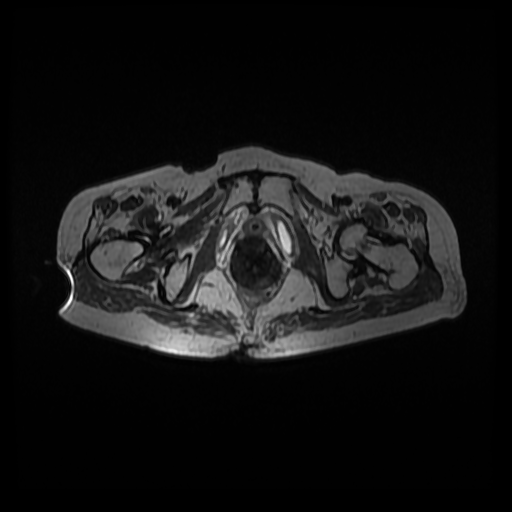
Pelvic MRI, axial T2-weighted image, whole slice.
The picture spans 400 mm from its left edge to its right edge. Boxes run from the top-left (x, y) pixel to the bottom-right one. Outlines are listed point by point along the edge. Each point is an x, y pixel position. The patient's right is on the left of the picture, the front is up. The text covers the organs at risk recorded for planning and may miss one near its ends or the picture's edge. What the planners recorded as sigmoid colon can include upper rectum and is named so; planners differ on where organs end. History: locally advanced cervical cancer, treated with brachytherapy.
Level: about 2 cm below the center of the femoral heads. The urinary bladder appears as two separate parts on this slice.
Urinary bladder (part 1): outline 233,215 237,216 238,219 232,227 225,248 222,249 219,246 220,239 228,219.
The urinary bladder (part 2) is seen at outline 272,212 276,213 280,219 284,222 291,235 292,252 289,255 283,251 279,242 278,234 274,226 274,223 269,216 270,213.